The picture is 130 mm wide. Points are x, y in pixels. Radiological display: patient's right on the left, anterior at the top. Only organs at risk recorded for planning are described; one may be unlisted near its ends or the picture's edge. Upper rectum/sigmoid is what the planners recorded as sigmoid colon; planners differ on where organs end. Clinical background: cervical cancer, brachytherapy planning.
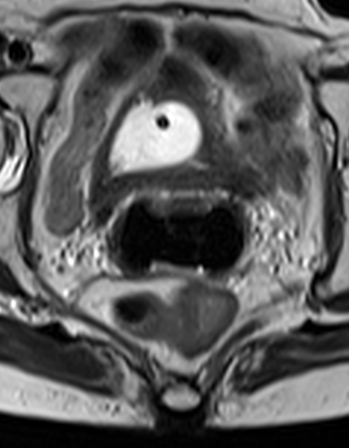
Brachytherapy planning MRI of the pelvis, axial T2 slice, magnified view.
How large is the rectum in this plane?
The rectum is 4.8 x 2.6 cm in width and depth here.
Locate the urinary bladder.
(171, 130).
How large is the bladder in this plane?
The urinary bladder is 6.5 x 6.1 cm in width and depth on this image.
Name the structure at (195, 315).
Rectum.
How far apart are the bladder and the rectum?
A gap of 28 mm separates the urinary bladder from the rectum on this image.